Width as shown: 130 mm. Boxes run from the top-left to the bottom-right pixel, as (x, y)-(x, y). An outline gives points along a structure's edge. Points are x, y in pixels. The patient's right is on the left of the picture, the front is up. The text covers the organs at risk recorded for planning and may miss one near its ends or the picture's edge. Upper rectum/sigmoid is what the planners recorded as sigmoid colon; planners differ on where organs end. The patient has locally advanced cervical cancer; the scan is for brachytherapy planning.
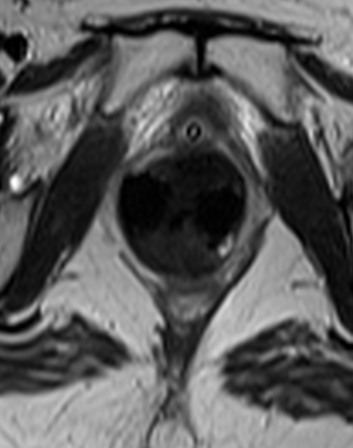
Pelvic MRI, axial T2 slice, cropped.
The rectum is 2.5 x 1.5 cm in width and depth here.
The rectum occupies outline (175, 287) (212, 287) (219, 297) (195, 324) (181, 324) (154, 300) (161, 290).